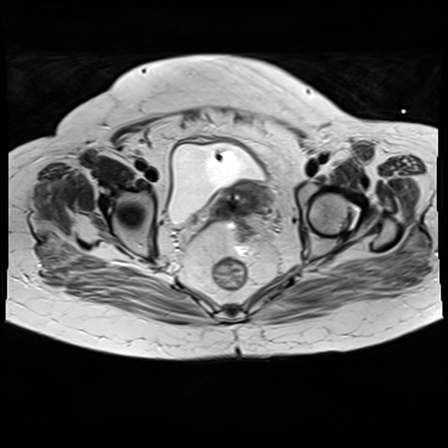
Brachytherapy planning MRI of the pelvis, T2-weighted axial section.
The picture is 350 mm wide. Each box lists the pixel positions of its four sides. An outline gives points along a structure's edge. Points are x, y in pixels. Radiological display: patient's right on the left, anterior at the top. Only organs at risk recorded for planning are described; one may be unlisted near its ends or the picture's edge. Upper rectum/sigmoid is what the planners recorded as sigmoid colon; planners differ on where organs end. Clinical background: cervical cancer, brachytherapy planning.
Level: about 0.5 cm above the center of the femoral heads. This slice includes the bladder, the rectum and the left femoral head. The bladder measures 79 x 70 mm (width x depth). The rectum measures 25 x 25 mm (width x depth). A gap of 38 mm separates the bladder from the rectum on this image.
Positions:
- Bladder: outline (185, 137) (226, 139) (237, 143) (254, 154) (265, 174) (261, 178) (241, 179) (231, 185) (219, 186) (188, 224) (174, 226) (165, 214) (170, 193) (170, 154) (175, 142)
- Rectum: outline (226, 258) (235, 259) (244, 263) (245, 266) (245, 277) (242, 283) (234, 289) (228, 289) (221, 286) (214, 276) (214, 269) (217, 263)
- Left femoral head: outline (322, 193) (336, 193) (346, 202) (346, 220) (342, 228) (333, 234) (319, 231) (310, 220) (312, 206)